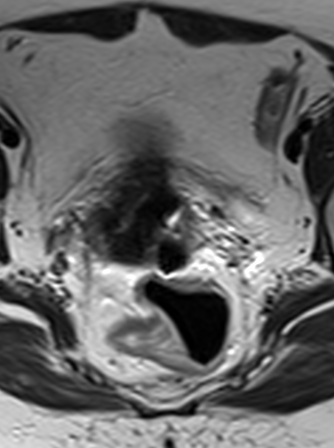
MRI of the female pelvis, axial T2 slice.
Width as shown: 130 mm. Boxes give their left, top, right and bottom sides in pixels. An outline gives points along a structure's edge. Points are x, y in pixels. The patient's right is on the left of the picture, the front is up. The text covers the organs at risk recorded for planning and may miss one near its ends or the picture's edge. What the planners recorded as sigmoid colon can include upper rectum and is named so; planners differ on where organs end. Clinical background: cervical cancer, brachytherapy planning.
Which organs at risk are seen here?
This slice includes the bladder and the rectum.
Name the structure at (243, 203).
Bladder.
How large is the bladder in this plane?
The bladder is 2.3 x 1.8 cm in width and depth on this image.
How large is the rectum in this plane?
The rectum is 5.1 x 4.0 cm in width and depth here.
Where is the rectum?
Box left=110, top=273, right=241, bottom=376.